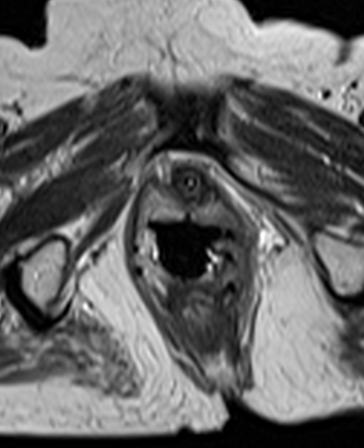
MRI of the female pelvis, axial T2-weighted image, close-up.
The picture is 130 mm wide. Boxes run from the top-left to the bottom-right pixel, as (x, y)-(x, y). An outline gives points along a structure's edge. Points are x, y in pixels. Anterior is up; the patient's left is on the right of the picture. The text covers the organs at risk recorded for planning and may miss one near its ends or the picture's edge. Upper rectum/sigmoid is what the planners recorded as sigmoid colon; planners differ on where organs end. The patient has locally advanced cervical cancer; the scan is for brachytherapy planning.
The rectum measures 18 x 16 mm (width x depth).
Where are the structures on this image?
The rectum occupies outline (189, 290) (206, 290) (224, 302) (224, 316) (212, 334) (195, 334) (177, 316) (177, 302).